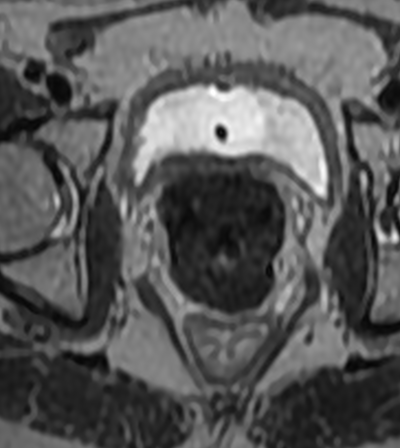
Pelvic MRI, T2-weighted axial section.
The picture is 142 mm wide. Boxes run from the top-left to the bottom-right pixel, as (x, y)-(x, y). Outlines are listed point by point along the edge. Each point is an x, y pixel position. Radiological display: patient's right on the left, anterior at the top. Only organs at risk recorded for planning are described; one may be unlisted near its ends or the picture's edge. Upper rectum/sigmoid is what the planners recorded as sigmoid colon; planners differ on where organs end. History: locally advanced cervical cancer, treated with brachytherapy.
The urinary bladder is 7.7 x 5.0 cm in width and depth on this image. The rectum is 3.2 x 2.3 cm in width and depth here.
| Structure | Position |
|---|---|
| urinary bladder | outline (190, 62) (249, 62) (297, 75) (324, 110) (335, 154) (332, 194) (317, 201) (269, 152) (165, 157) (143, 187) (130, 187) (121, 176) (130, 99) (157, 73) |
| rectum | outline (192, 315) (220, 321) (266, 317) (273, 324) (273, 330) (255, 357) (236, 376) (212, 379) (201, 368) (185, 328) (185, 321) |